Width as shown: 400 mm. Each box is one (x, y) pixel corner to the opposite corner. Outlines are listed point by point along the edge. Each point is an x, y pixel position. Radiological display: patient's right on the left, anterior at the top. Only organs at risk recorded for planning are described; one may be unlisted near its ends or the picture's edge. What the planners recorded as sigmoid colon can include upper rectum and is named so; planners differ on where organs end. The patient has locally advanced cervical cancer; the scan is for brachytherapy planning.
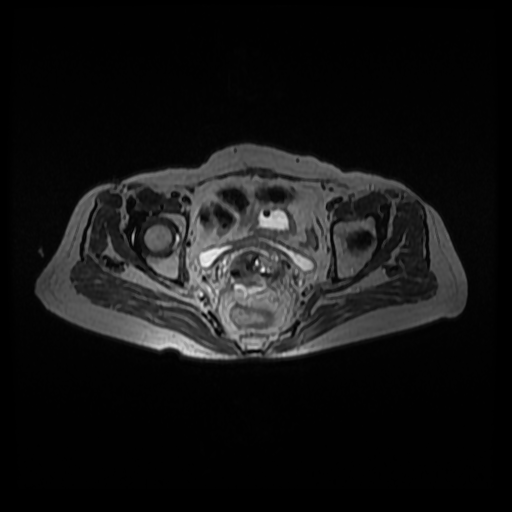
Pelvic MRI, T2-weighted axial section, full field of view.
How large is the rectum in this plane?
The rectum is 34 x 21 mm in width and depth here.
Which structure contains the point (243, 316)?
Rectum.
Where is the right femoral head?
Outline 152,225 161,225 169,228 171,231 171,240 169,245 166,249 160,252 151,251 144,243 144,232.
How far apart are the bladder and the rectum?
A gap of 35 mm separates the urinary bladder from the rectum on this image.
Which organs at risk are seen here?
This slice includes the urinary bladder, the rectum and the right femoral head.